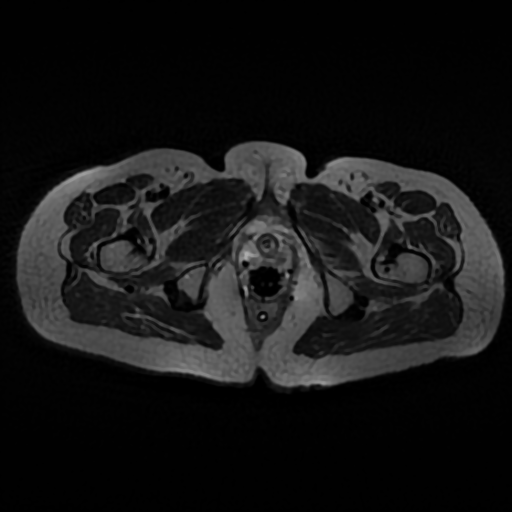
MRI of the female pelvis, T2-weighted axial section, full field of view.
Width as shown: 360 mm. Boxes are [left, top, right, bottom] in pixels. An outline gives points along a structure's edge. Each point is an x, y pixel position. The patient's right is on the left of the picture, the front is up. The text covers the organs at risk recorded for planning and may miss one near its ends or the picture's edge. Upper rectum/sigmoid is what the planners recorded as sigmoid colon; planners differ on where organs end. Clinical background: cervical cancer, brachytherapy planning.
This image is taken about 4 cm caudal to the center of the femoral heads. Organs at risk on this image: the rectum. The rectum measures 2.2 x 2.1 cm (width x depth).
The rectum occupies outline 250,297 253,298 256,303 262,302 267,304 272,303 276,304 277,306 276,311 266,325 258,326 254,323 253,312 247,303 247,300.